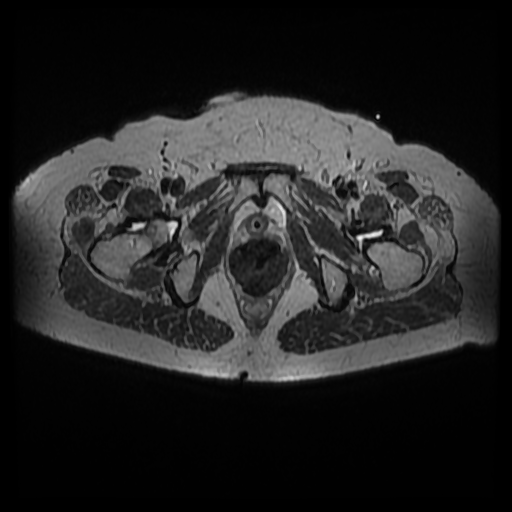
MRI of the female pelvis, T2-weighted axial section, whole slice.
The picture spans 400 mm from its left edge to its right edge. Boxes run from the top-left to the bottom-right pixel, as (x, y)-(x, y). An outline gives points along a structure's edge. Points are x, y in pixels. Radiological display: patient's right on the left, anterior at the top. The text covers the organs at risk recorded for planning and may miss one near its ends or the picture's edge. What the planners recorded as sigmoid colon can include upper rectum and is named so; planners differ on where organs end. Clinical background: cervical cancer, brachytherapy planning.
Level: about 2.5 cm below the center of the femoral heads. The rectum is 28 x 19 mm in width and depth here.
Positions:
- Rectum: outline (266, 298) (271, 298) (274, 301) (274, 305) (269, 315) (263, 321) (253, 321) (248, 318) (239, 305) (242, 299) (248, 302) (260, 303)